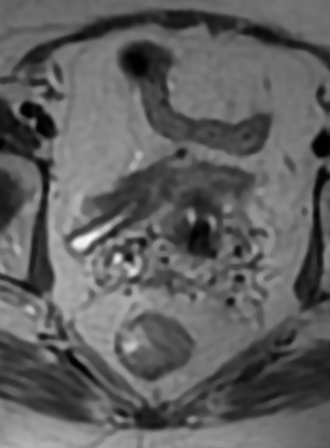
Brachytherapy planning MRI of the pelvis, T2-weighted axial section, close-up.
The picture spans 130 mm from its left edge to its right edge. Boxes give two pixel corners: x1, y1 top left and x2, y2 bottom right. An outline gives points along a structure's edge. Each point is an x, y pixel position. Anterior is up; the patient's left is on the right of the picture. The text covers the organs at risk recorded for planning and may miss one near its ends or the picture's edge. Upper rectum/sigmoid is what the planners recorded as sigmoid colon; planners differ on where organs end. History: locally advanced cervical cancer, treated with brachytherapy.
This slice includes the bladder and the rectum. The bladder is 75 x 40 mm in width and depth on this image. The rectum is 28 x 25 mm in width and depth here. The bladder and the rectum lie 31 mm apart at their closest.
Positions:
- Bladder: outline 178,151 208,167 246,172 251,180 238,193 219,193 144,214 85,251 72,251 65,246 65,236 74,236 91,221 83,208 85,199 110,193 129,174 161,165
- Rectum: outline 142,312 159,312 185,329 189,353 184,363 161,374 138,374 123,361 119,331